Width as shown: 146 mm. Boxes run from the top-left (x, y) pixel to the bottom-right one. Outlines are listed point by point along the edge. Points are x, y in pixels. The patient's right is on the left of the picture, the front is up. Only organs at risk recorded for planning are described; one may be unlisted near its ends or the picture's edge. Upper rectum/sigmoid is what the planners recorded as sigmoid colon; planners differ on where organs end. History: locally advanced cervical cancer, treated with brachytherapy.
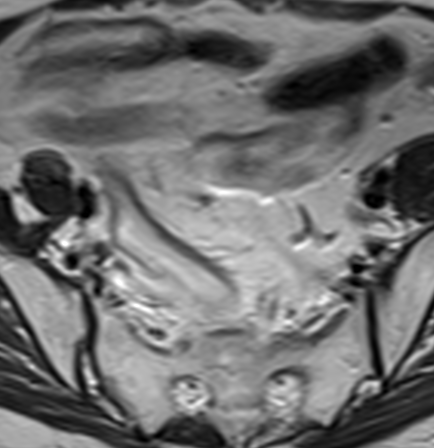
Pelvic MRI for brachytherapy planning, axial T2 slice.
The upper rectum/sigmoid is seen to the patient's right of the midline.
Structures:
- Upper rectum/sigmoid: outline 102,164 130,179 136,201 158,228 195,250 231,284 228,308 222,311 207,308 115,241 115,207 99,170